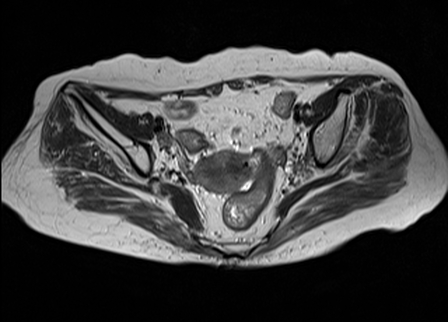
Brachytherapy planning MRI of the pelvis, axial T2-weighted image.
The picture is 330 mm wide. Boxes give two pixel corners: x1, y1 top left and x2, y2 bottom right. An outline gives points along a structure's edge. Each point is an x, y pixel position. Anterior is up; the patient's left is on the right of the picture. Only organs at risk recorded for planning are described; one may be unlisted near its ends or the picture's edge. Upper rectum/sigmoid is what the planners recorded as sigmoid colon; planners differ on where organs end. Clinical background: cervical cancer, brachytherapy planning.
The slice passes about 3.5 cm above the center of the femoral heads. Organs at risk on this image: the upper rectum/sigmoid.
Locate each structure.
The upper rectum/sigmoid is seen at outline 266,154 276,161 276,178 273,181 272,191 258,214 247,227 233,228 224,220 223,209 233,196 254,188 258,181 262,158.